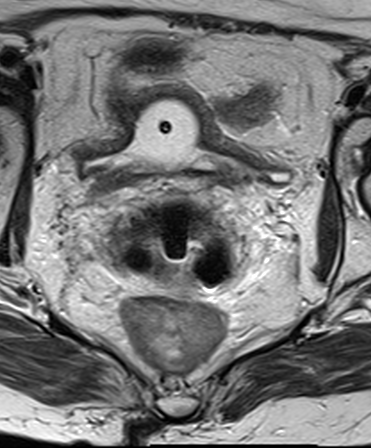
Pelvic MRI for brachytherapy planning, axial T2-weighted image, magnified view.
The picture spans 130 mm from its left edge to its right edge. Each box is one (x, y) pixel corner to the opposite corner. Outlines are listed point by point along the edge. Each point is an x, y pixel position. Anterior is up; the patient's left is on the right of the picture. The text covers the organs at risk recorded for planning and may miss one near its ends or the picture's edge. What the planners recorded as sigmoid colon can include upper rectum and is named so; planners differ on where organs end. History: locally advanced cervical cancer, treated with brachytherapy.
Organs at risk on this slice: the urinary bladder and the rectum. The rectum is 39 x 28 mm in width and depth here. The urinary bladder and the rectum lie 35 mm apart at their closest.
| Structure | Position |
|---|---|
| urinary bladder | outline 129,38 170,38 186,43 190,49 182,68 186,86 211,106 243,150 286,168 288,179 157,175 125,182 102,200 90,202 90,179 75,172 72,154 86,143 113,134 107,90 |
| rectum | box (121, 296) to (231, 374) |